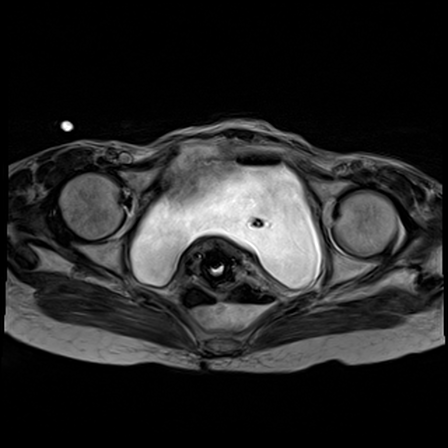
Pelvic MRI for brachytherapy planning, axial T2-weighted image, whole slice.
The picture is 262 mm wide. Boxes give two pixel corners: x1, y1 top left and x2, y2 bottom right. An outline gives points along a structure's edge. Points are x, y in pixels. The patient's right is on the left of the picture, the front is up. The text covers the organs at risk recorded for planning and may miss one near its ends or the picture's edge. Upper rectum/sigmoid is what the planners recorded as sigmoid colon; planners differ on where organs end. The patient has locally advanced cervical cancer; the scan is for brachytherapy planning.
This image is taken about 1 cm cranial to the center of the femoral heads. The urinary bladder measures 113 x 80 mm (width x depth). The rectum is 57 x 31 mm in width and depth here.
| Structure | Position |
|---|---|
| urinary bladder | box x1=130 y1=151 x2=322 y2=287 |
| rectum | box x1=182 y1=280 x2=279 y2=332 |
| right femoral head | box x1=60 y1=174 x2=122 y2=237 |
| left femoral head | box x1=336 y1=190 x2=395 y2=257 |